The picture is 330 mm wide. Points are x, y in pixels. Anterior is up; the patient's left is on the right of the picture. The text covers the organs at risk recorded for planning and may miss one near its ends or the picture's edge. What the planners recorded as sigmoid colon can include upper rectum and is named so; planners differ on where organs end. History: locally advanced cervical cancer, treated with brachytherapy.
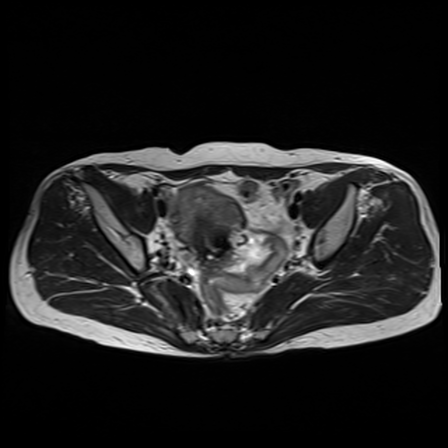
Pelvic MRI for brachytherapy planning, axial T2-weighted image, whole slice.
The slice passes about 4 cm cranial to the center of the femoral heads. The upper rectum/sigmoid is seen across the midline.
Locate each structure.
The upper rectum/sigmoid lies at (256, 279).